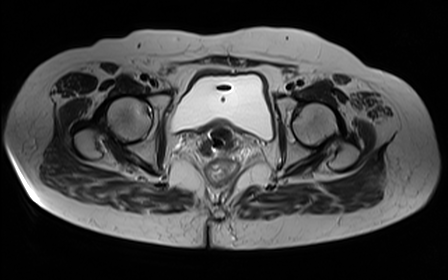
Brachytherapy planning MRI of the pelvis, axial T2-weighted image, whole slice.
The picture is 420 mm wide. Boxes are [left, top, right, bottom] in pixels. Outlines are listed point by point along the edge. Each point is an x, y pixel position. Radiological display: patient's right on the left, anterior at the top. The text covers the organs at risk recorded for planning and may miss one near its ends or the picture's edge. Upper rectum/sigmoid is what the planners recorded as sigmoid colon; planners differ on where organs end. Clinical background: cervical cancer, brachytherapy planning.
The slice passes near the widest part of the femoral heads. Organs at risk on this image: the bladder and the rectum. The rectum is 34 x 26 mm in width and depth here.
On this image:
- Bladder: outline 206,66 231,72 258,70 266,77 266,93 275,125 275,136 270,140 252,136 226,121 212,121 198,130 179,133 172,133 168,129 172,114 195,73
- Rectum: outline 216,158 231,158 240,164 234,174 221,185 214,185 205,175 205,167